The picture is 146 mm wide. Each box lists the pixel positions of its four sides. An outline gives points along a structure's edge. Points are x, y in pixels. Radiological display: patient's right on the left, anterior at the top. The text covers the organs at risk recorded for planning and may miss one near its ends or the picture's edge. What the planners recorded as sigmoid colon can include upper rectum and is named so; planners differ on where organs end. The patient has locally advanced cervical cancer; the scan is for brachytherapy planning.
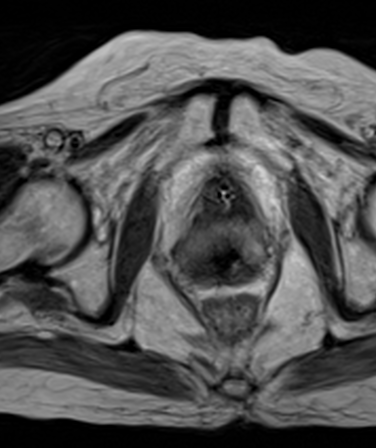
MRI of the female pelvis, T2-weighted axial section.
Organs at risk on this slice: the rectum. The rectum measures 22 x 18 mm (width x depth).
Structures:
- Rectum: outline (243, 292) (256, 300) (254, 315) (241, 334) (227, 336) (203, 317) (201, 303) (210, 294)